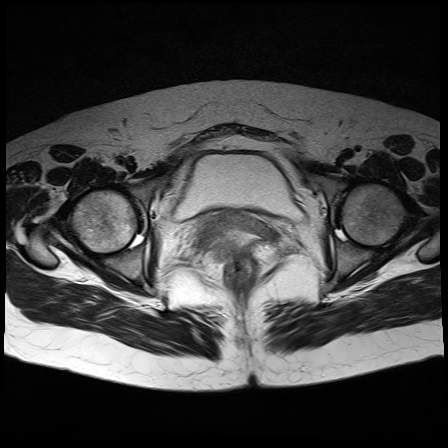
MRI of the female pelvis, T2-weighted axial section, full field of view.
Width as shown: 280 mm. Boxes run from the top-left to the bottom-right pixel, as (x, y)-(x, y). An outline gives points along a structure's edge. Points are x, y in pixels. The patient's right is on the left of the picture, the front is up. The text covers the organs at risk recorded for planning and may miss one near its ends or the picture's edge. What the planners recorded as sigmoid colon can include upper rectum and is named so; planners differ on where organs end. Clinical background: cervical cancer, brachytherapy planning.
Level: near the widest part of the femoral heads. Organs at risk on this slice: the bladder, the rectum and both femoral heads. The rectum is 21 x 31 mm in width and depth here. A gap of 28 mm separates the bladder from the rectum on this image. On this section the femoral heads are 42 mm (right) and 40 mm (left) across.
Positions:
- Bladder: box (171, 150)-(304, 223)
- Rectum: box (224, 254)-(256, 302)
- Right femoral head: box (73, 190)-(137, 252)
- Left femoral head: box (341, 184)-(402, 244)